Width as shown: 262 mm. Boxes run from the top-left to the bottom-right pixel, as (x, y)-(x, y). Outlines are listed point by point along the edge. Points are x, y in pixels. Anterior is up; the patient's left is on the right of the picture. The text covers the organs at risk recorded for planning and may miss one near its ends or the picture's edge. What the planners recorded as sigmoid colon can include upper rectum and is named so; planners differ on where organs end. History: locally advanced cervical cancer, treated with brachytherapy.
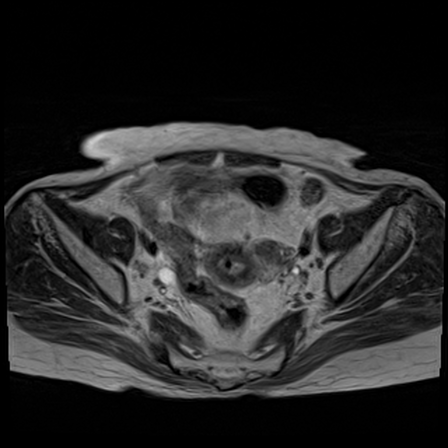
Pelvic MRI, T2-weighted axial section, whole slice.
This image is taken about 4 cm cranial to the center of the femoral heads. The upper rectum/sigmoid lies across the midline.
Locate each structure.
The upper rectum/sigmoid occupies outline (206, 167) (256, 167) (283, 178) (283, 199) (273, 209) (258, 203) (248, 192) (203, 196) (184, 234) (196, 255) (200, 275) (244, 301) (245, 318) (231, 326) (223, 325) (209, 305) (181, 290) (170, 249) (142, 223) (142, 209) (151, 203) (171, 228) (177, 188) (188, 172).